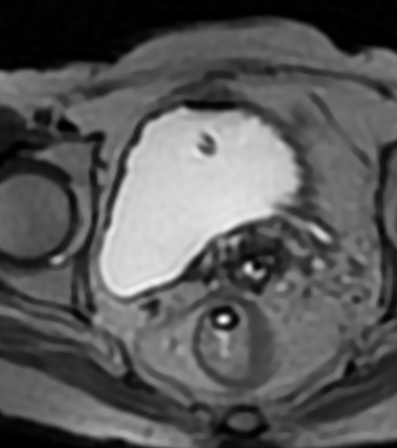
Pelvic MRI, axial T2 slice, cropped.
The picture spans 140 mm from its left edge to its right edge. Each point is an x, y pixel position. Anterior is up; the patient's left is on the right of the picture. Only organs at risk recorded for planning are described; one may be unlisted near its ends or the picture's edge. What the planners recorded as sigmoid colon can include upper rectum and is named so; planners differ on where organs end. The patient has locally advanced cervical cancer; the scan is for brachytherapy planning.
Organs at risk on this slice: the bladder and the rectum. The rectum is 2.9 x 3.2 cm in width and depth here. A gap of 15 mm separates the bladder from the rectum on this image.
On this image:
- Bladder: (196, 169)
- Rectum: (229, 322)